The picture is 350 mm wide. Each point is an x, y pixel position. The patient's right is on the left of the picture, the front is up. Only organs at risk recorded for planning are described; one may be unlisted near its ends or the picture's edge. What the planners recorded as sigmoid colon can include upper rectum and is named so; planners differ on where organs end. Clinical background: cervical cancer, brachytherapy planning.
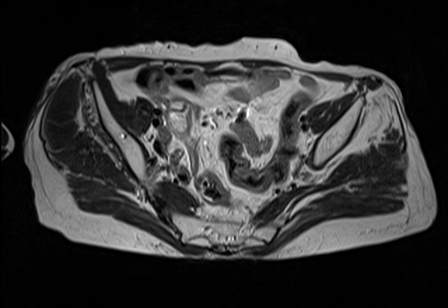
Pelvic MRI for brachytherapy planning, axial T2-weighted image.
Level: about 5 cm cranial to the center of the femoral heads. Organs at risk on this slice: the upper rectum/sigmoid colon. The upper rectum/sigmoid colon lies to the patient's right of the midline.
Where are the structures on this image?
The upper rectum/sigmoid colon is seen at (210, 188).